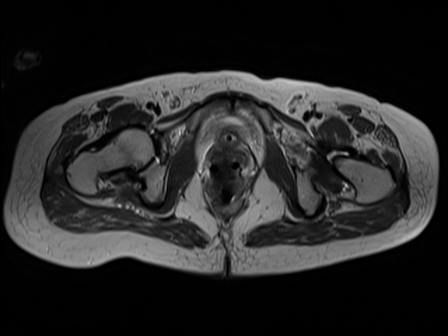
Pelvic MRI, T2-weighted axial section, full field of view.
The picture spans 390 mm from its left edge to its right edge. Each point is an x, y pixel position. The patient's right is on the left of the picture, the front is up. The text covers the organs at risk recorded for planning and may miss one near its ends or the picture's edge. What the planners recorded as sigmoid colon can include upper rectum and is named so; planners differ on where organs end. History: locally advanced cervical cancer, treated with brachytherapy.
The slice passes about 2 cm caudal to the center of the femoral heads. This slice includes the bladder. The bladder measures 3.2 x 1.2 cm (width x depth).
[{"name": "bladder", "at": "(233, 121)"}]